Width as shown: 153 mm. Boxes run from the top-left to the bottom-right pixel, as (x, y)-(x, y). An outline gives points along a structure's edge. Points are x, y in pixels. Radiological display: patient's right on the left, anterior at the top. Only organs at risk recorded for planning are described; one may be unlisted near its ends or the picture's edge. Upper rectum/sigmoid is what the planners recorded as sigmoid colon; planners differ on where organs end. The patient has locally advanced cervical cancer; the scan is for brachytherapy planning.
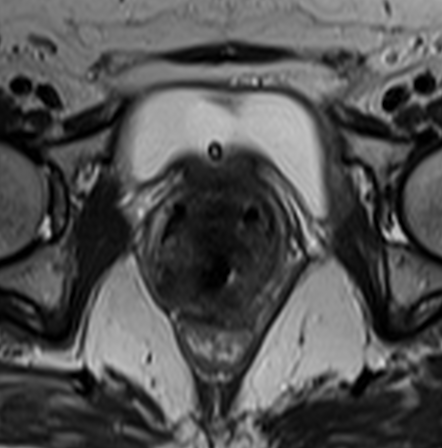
Brachytherapy planning MRI of the pelvis, axial T2 slice, magnified view.
The rectum is 2.6 x 1.8 cm in width and depth here.
The urinary bladder lies at box (117, 85)-(331, 223).
Rectum: box (177, 316)-(252, 365).